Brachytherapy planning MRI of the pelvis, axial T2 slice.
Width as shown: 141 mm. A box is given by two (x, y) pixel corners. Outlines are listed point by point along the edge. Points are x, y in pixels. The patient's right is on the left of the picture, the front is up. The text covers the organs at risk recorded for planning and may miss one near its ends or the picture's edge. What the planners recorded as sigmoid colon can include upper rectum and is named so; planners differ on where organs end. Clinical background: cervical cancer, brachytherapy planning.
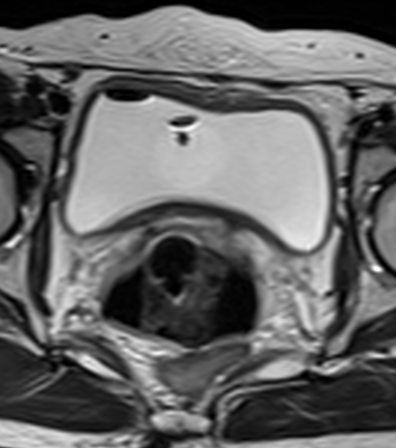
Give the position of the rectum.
Box (155, 343)-(249, 395).
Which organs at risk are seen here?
Organs at risk on this image: the urinary bladder and the rectum.
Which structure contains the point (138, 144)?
Urinary bladder.
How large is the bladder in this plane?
The urinary bladder is 97 x 62 mm in width and depth on this image.
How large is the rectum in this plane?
The rectum is 34 x 19 mm in width and depth here.